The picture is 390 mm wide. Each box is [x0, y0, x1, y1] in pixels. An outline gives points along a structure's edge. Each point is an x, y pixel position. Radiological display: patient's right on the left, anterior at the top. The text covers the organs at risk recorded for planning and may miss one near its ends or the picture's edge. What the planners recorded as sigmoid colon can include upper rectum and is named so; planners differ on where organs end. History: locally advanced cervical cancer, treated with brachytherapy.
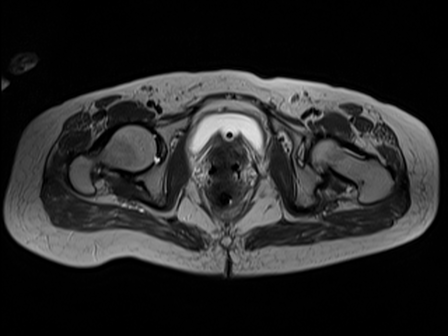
Pelvic MRI for brachytherapy planning, axial T2-weighted image, full field of view.
The slice passes about 1 cm caudal to the center of the femoral heads. Organs at risk on this slice: the urinary bladder and the rectum. The rectum is 2.6 x 1.2 cm in width and depth here. The urinary bladder and the rectum lie 48 mm apart at their closest.
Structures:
- Urinary bladder: outline 209,111 240,112 259,122 266,132 265,151 258,154 237,135 231,140 224,140 217,133 199,151 189,151 185,146 188,132
- Rectum: outline 235,206 238,206 241,209 241,213 233,219 220,219 213,213 213,210 216,207 220,207 224,210 228,210